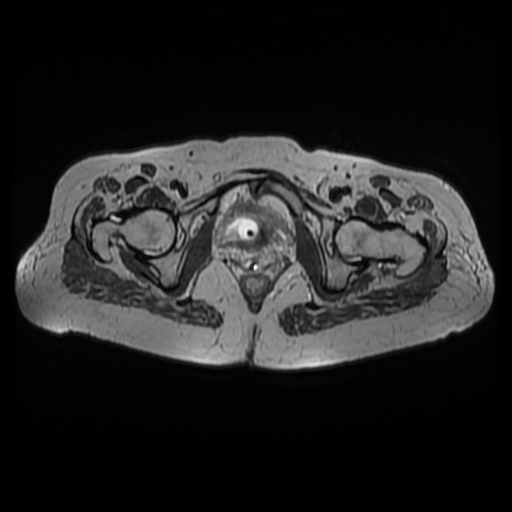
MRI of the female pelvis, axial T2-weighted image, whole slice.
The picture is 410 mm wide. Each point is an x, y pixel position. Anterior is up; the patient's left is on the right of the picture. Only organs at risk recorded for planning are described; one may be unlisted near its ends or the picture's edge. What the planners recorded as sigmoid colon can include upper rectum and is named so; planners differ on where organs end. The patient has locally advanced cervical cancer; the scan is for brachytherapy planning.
Level: about 1 cm caudal to the center of the femoral heads. The urinary bladder is 5.8 x 3.8 cm in width and depth on this image. The rectum is 2.2 x 1.6 cm in width and depth here.
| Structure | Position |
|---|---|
| urinary bladder | (244, 224) |
| rectum | (253, 286) |